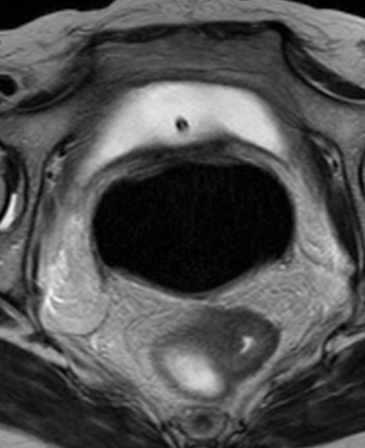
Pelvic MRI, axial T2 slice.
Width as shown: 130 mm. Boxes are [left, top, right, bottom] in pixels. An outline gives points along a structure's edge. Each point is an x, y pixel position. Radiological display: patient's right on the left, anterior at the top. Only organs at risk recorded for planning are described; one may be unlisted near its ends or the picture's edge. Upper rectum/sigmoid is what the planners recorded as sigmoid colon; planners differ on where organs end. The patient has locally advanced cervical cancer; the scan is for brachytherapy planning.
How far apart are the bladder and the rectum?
The urinary bladder and the rectum lie 54 mm apart at their closest.
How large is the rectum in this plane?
The rectum measures 46 x 32 mm (width x depth).
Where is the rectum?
Outline 204,308 247,310 276,328 276,344 240,382 213,396 193,396 156,373 150,344 170,326 188,326.
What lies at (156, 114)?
Urinary bladder.
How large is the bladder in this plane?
The urinary bladder is 84 x 48 mm in width and depth on this image.